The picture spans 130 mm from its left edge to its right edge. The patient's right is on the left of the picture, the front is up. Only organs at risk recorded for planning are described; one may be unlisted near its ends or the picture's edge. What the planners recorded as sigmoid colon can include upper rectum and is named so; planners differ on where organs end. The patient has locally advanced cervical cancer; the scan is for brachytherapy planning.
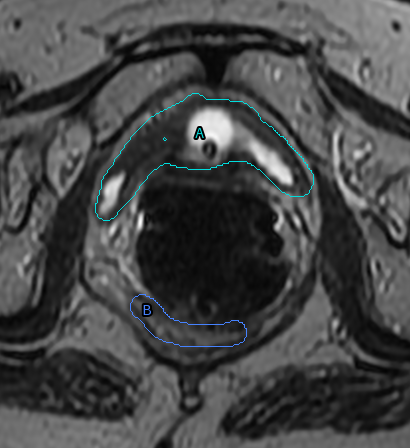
MRI of the female pelvis, T2-weighted axial section, with lettered outlines.
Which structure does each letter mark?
A: urinary bladder
B: rectum